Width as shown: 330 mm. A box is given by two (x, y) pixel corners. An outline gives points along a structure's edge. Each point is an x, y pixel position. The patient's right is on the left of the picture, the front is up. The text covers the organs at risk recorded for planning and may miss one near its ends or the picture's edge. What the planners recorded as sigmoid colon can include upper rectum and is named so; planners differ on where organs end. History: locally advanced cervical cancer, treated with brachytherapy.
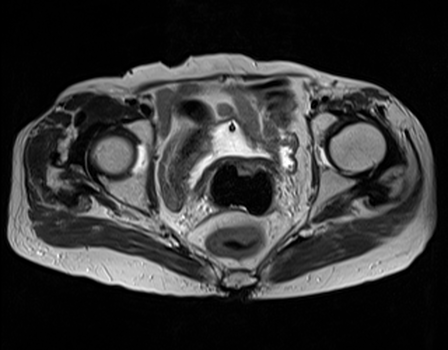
Pelvic MRI for brachytherapy planning, T2-weighted axial section, whole slice.
The slice passes about 1 cm above the center of the femoral heads. The rectum measures 4.4 x 2.6 cm (width x depth).
The urinary bladder occupies outline (227, 116) (231, 116) (252, 137) (259, 137) (270, 146) (279, 158) (277, 163) (261, 156) (219, 157) (202, 179) (189, 188) (186, 175) (206, 142) (207, 128).
Rectum: outline (221, 226) (259, 226) (265, 231) (263, 244) (255, 254) (242, 259) (219, 258) (206, 248) (206, 242) (209, 234).
The right femoral head occupies outline (109, 136) (125, 137) (132, 144) (132, 158) (121, 171) (102, 171) (94, 161) (94, 147).
The left femoral head lies at outline (356, 122) (368, 122) (377, 128) (384, 139) (384, 151) (375, 161) (363, 168) (345, 170) (332, 161) (328, 151) (328, 143) (333, 136) (339, 135) (345, 128).